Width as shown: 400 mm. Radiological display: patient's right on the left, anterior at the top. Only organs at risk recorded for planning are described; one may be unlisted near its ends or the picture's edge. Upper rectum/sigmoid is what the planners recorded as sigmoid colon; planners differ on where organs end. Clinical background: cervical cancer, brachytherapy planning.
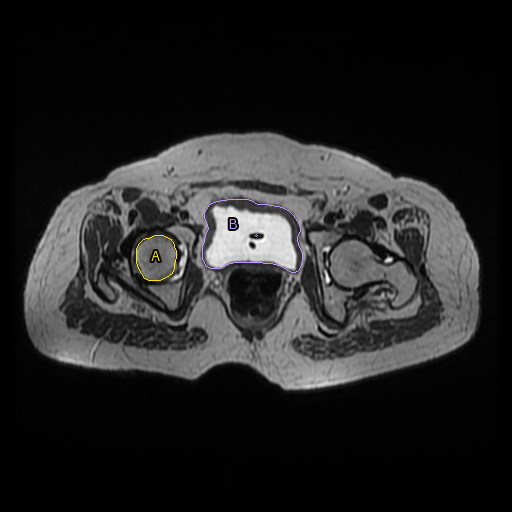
Brachytherapy planning MRI of the pelvis, axial T2-weighted image, with lettered outlines.
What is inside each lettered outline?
A: right femoral head
B: bladder
The slice passes about 0.5 cm below the center of the femoral heads.